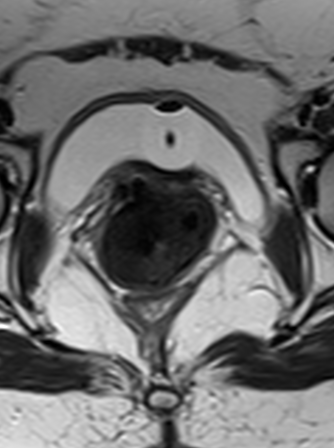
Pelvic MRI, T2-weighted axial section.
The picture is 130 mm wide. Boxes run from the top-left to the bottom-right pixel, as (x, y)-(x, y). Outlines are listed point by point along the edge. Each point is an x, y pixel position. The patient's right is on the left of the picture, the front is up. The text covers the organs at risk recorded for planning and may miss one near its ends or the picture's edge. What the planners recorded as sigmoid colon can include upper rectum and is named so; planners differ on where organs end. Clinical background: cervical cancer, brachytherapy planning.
The bladder measures 90 x 55 mm (width x depth). The rectum measures 27 x 19 mm (width x depth). The bladder and the rectum lie 30 mm apart at their closest.
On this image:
- Bladder: box (39, 90)-(269, 229)
- Rectum: box (124, 278)-(193, 325)